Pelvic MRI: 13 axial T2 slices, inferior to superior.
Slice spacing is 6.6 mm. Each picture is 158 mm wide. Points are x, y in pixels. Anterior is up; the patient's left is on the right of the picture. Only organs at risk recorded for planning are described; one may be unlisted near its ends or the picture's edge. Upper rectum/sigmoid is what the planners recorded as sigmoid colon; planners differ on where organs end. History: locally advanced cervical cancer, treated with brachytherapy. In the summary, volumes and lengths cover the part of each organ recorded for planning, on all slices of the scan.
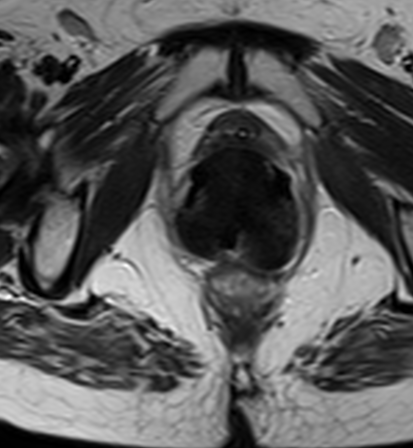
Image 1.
Points: rectum (229, 282).
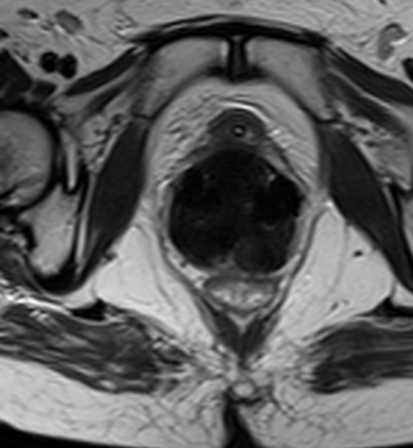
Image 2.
Points: rectum (240, 293). The rectum measures 27 x 12 mm (width x depth).
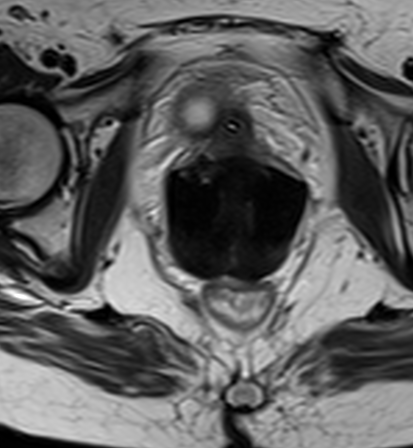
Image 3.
Points: urinary bladder (193, 112), rectum (243, 309). The urinary bladder and the rectum lie 60 mm apart at their closest.
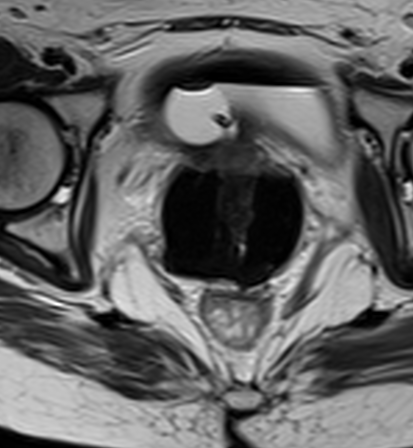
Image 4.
Points: urinary bladder (204, 98), rectum (237, 318). A gap of 56 mm separates the urinary bladder from the rectum on this image.
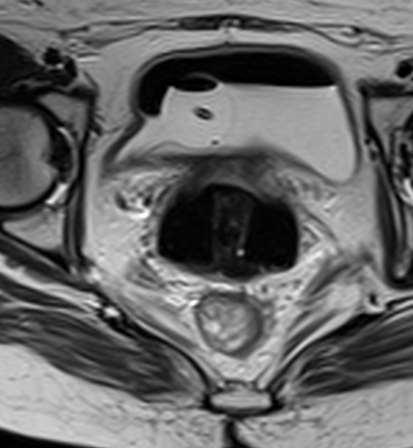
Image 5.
Points: urinary bladder (198, 101), rectum (229, 320). The rectum is 26 x 23 mm in width and depth here. A gap of 52 mm separates the urinary bladder from the rectum on this image.
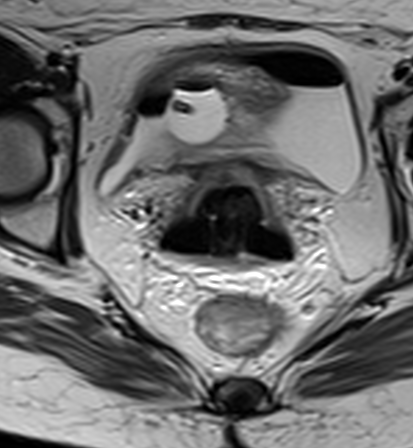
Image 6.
Points: urinary bladder (284, 106), rectum (234, 326). The rectum measures 34 x 24 mm (width x depth).
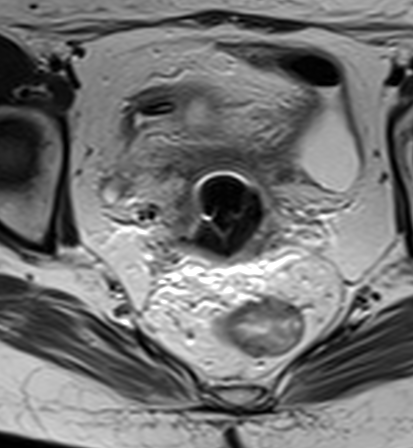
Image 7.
Points: urinary bladder (326, 148), rectum (268, 326). The urinary bladder is 91 x 58 mm in width and depth on this image. A gap of 45 mm separates the urinary bladder from the rectum on this image.
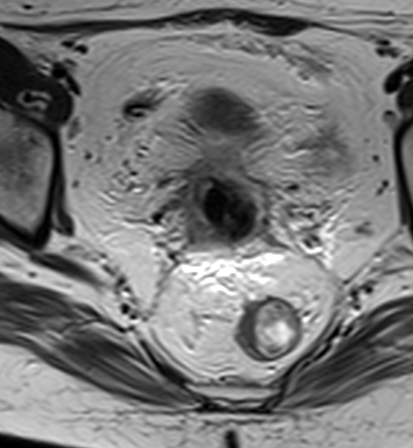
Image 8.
Points: urinary bladder (part 1) (143, 101), urinary bladder (part 2) (329, 154), rectum (268, 326). The urinary bladder and the rectum lie 50 mm apart at their closest. This slice cuts the urinary bladder in two places.
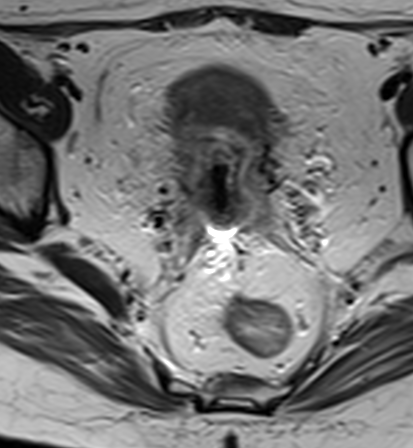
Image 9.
Points: rectum (259, 323). The rectum measures 27 x 26 mm (width x depth).
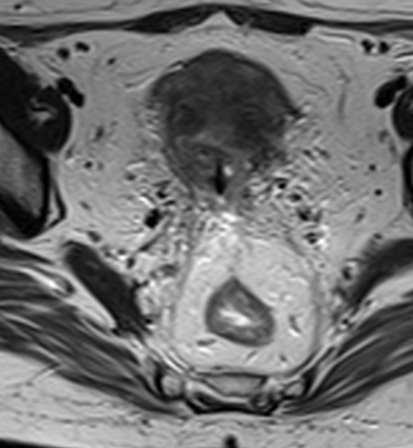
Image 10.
Points: rectum (237, 312). The rectum measures 26 x 26 mm (width x depth).
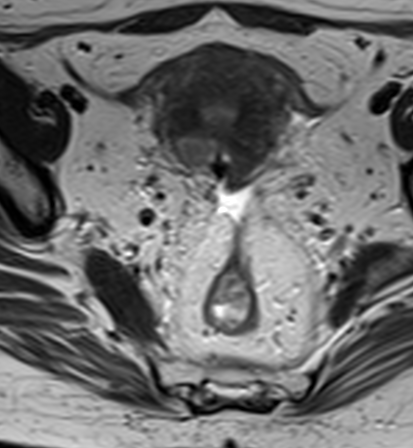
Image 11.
Points: rectum (229, 301).
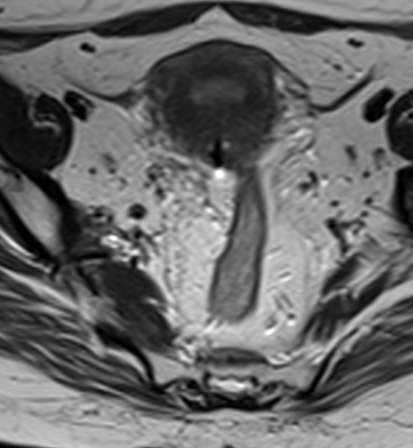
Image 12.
Points: upper rectum/sigmoid (237, 279).
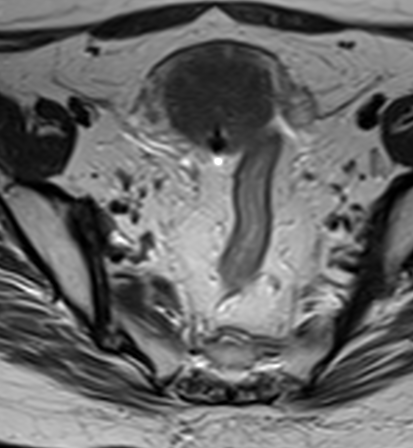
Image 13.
Points: upper rectum/sigmoid (251, 195).
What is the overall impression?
Urinary bladder, as recorded: about 99 mL, 4.0 cm tall. The recorded part of the rectum is 6.9 cm tall, about 31 mL. Upper rectum/sigmoid, recorded part: about 12 mL over 1.6 cm in height. The rectum is deepest on image 11 (40 mm front to back).